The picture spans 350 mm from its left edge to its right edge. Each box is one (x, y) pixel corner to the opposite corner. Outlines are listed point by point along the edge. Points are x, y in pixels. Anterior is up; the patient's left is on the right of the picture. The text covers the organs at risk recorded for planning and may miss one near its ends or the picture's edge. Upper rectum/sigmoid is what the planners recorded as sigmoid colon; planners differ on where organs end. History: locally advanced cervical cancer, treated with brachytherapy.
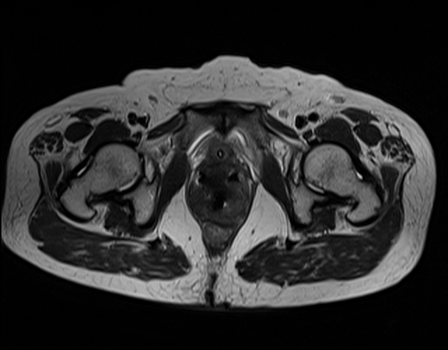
MRI of the female pelvis, axial T2 slice.
This image is taken about 1 cm caudal to the center of the femoral heads. Organs at risk on this slice: the rectum. The rectum measures 2.3 x 1.8 cm (width x depth).
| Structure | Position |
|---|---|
| rectum | outline 206,223 210,223 220,227 228,228 231,231 231,235 224,242 220,244 210,244 206,238 206,233 203,228 203,226 |